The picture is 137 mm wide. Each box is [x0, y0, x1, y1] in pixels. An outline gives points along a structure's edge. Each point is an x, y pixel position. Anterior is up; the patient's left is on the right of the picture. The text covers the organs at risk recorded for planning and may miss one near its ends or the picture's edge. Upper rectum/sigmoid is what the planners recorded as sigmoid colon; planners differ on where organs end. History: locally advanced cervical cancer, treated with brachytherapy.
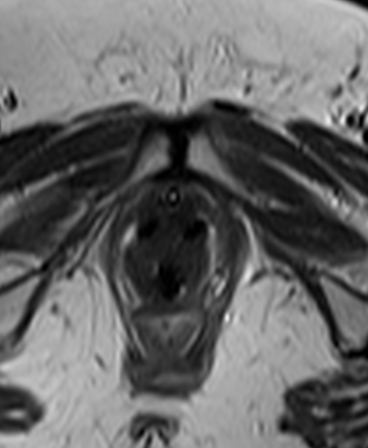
Pelvic MRI, T2-weighted axial section, close-up.
The rectum measures 2.5 x 1.7 cm (width x depth).
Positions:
- Rectum: outline 139,311 146,311 153,318 177,318 188,311 195,311 199,322 192,336 174,354 160,354 142,332 135,318